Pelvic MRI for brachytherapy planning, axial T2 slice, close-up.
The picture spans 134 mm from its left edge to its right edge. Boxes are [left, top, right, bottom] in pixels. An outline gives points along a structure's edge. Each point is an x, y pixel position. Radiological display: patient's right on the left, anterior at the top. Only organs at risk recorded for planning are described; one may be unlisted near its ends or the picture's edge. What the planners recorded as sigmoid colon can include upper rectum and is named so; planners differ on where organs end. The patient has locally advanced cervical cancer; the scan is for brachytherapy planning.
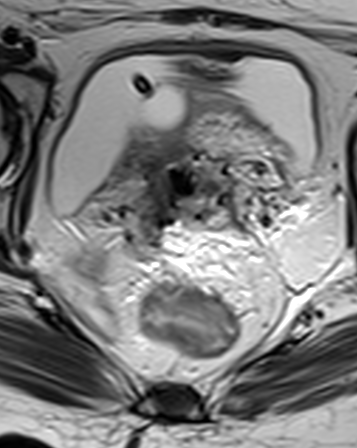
Organs at risk on this slice: the urinary bladder and the rectum. The urinary bladder is 103 x 67 mm in width and depth on this image. The rectum measures 35 x 27 mm (width x depth).
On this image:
- Urinary bladder: box [48, 40, 321, 216]
- Rectum: box [144, 285, 236, 355]